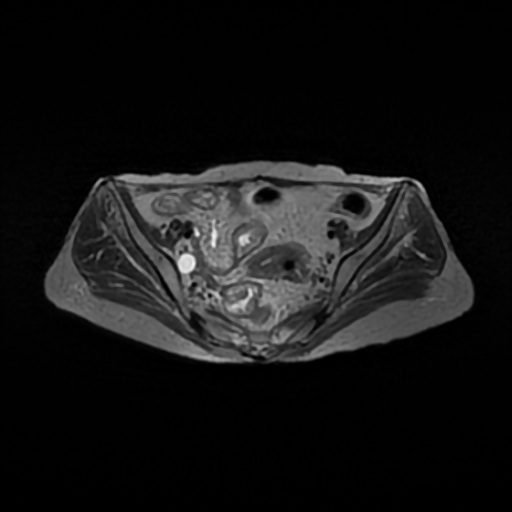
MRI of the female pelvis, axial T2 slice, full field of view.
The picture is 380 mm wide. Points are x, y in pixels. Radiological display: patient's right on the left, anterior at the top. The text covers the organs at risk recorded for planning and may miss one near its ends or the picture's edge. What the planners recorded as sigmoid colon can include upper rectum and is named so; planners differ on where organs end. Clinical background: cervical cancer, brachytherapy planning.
The slice passes about 5 cm cranial to the center of the femoral heads. This slice includes the upper rectum/sigmoid colon.
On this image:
- Upper rectum/sigmoid colon: (242, 299)